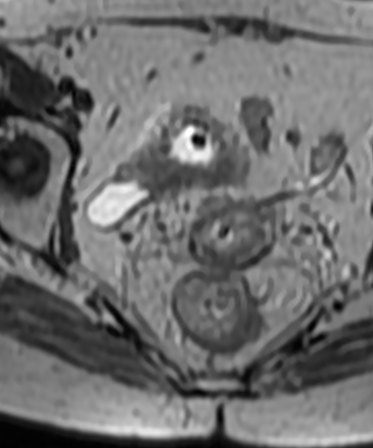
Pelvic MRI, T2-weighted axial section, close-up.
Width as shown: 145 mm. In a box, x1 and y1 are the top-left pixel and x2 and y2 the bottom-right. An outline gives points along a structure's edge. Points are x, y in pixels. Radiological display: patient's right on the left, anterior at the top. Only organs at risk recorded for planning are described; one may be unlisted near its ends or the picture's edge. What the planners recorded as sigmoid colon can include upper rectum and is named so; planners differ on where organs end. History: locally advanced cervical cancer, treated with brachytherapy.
The urinary bladder measures 63 x 47 mm (width x depth). The urinary bladder and the rectum lie 32 mm apart at their closest.
The urinary bladder lies at outline 186,110 204,112 212,122 235,130 247,151 247,165 241,177 227,186 204,182 173,186 134,208 116,227 93,227 87,219 87,204 118,177 124,163 167,116.
The rectum is seen at box x1=175 y1=272 x2=260 y2=353.
Right femoral head: box x1=6 y1=154 x2=28 y2=176.